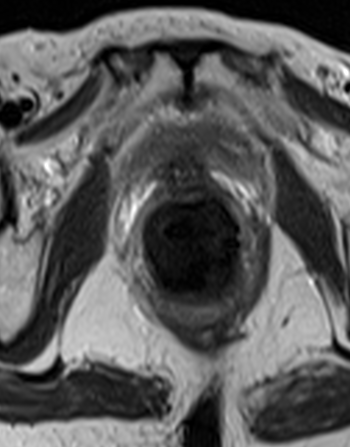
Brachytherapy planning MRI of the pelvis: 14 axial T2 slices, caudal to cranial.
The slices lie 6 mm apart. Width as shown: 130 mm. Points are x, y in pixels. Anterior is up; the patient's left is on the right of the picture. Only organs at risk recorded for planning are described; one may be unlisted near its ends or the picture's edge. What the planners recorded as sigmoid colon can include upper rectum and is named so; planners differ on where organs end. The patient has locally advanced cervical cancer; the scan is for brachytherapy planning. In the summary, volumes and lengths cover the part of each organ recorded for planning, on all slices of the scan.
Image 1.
Points: rectum (182, 315).
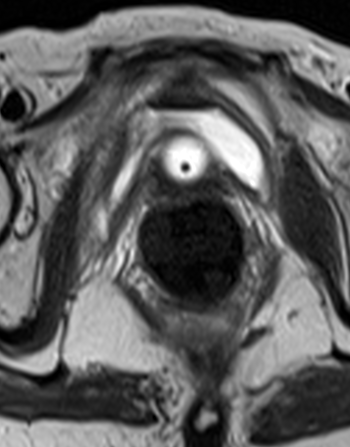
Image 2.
Points: bladder (190, 101), rectum (199, 329). The bladder and the rectum lie 31 mm apart at their closest.
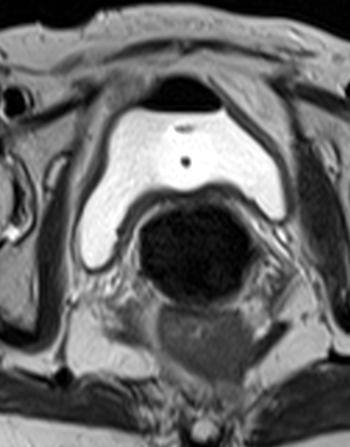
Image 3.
Points: bladder (179, 135), rectum (218, 343). The rectum measures 3.4 x 2.8 cm (width x depth).
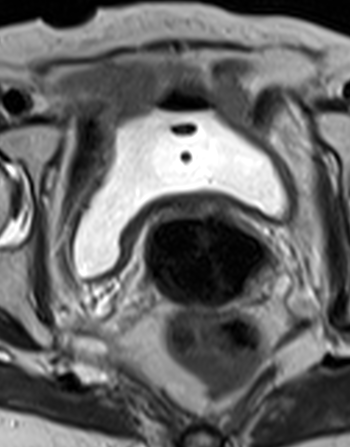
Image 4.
Points: bladder (165, 148), rectum (221, 349).
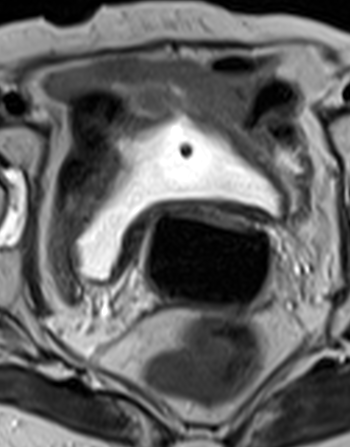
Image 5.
Points: bladder (174, 157), rectum (218, 357). The bladder measures 7.9 x 6.4 cm (width x depth). The bladder and the rectum lie 32 mm apart at their closest.
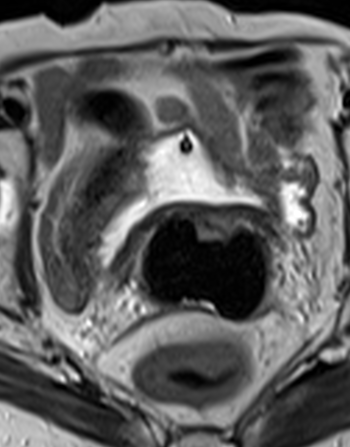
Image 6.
Points: bladder (174, 165), rectum (171, 374). The rectum measures 4.4 x 2.6 cm (width x depth).
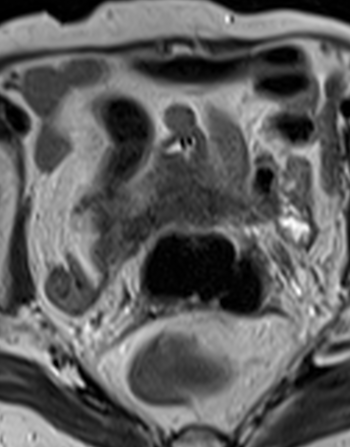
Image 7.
Points: bladder (185, 146), rectum (185, 363). The bladder is 1.6 x 2.5 cm in width and depth on this image. A gap of 58 mm separates the bladder from the rectum on this image.
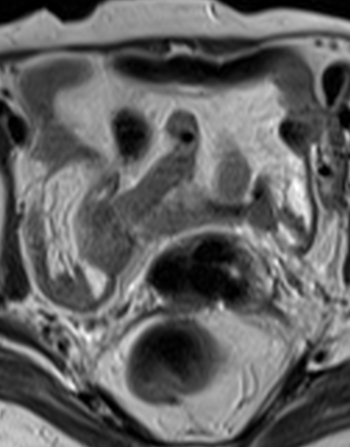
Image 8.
Points: bladder (182, 129), rectum (174, 363). The bladder is 1.2 x 1.5 cm in width and depth on this image. The rectum is 3.5 x 3.5 cm in width and depth here.
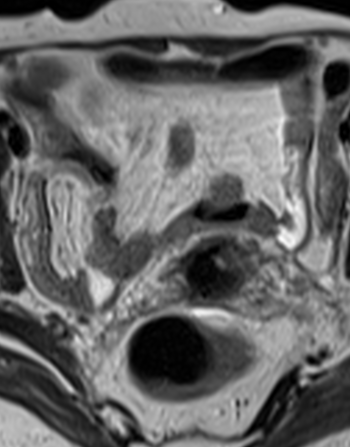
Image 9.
Points: bladder (182, 137), rectum (185, 354). The rectum measures 6.8 x 3.8 cm (width x depth).
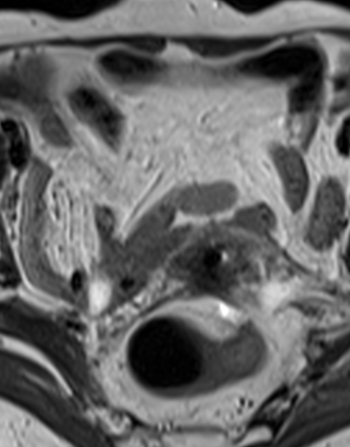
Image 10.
Points: rectum (187, 352). The rectum measures 5.2 x 4.1 cm (width x depth).
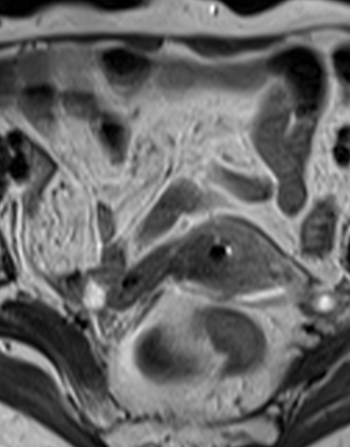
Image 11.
Points: rectum (182, 346).
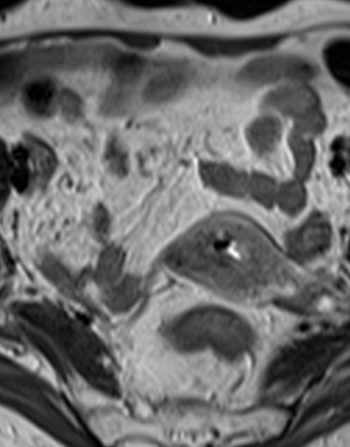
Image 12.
Points: upper rectum/sigmoid (221, 329).
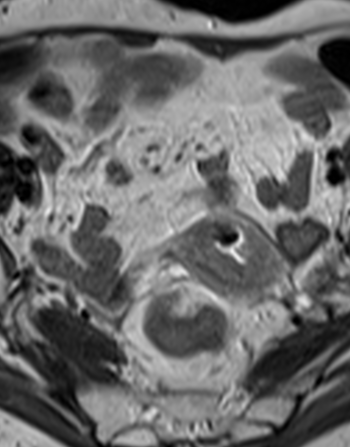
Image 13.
Points: upper rectum/sigmoid (182, 335). The upper rectum/sigmoid lies across the midline.
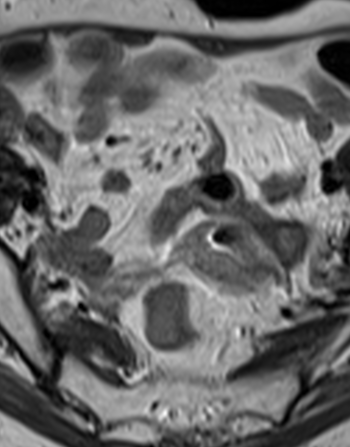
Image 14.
Points: upper rectum/sigmoid (165, 304). The upper rectum/sigmoid lies to the patient's right of the midline.
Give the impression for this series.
Bladder, as recorded: about 71 mL, 5.1 cm tall. The recorded part of the rectum is 6.6 cm tall, about 59 mL. The recorded part of the upper rectum/sigmoid is 1.8 cm tall, about 10 mL. The rectum is deepest on image 10 (41 mm front to back).